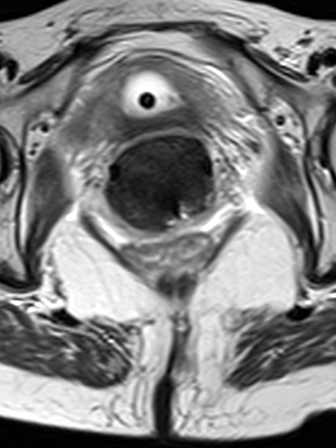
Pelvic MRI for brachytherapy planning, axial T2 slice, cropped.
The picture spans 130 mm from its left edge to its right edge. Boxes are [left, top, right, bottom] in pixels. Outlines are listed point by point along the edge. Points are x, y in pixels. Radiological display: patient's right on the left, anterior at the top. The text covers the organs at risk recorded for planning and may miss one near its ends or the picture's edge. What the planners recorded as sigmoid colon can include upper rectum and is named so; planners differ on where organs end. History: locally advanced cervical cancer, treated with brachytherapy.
Organs at risk on this image: the urinary bladder and the rectum. The urinary bladder and the rectum lie 39 mm apart at their closest.
[{"name": "urinary bladder", "at": "outline 146,57 166,57 192,71 217,93 222,115 205,132 175,124 141,137 71,144 64,137 66,122 95,83 117,61"}, {"name": "rectum", "at": "outline 185,234 209,236 214,241 214,251 197,280 183,294 166,292 139,270 127,265 120,256 120,251 129,243 161,243"}]